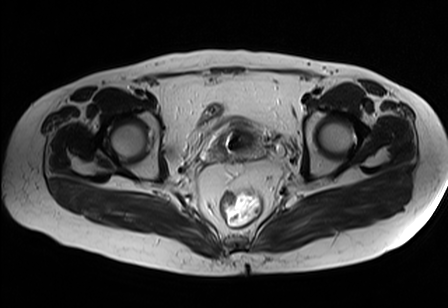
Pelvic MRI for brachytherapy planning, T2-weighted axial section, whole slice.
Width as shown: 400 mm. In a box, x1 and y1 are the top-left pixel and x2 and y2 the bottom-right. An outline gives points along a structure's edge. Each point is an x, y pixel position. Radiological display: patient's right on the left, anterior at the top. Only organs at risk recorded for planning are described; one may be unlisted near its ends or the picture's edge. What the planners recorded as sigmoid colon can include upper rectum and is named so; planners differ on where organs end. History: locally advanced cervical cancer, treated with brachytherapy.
The slice passes about 1 cm cranial to the center of the femoral heads. Organs at risk on this slice: the bladder, the rectum and both femoral heads. The rectum is 3.9 x 3.6 cm in width and depth here. The bladder and the rectum lie 61 mm apart at their closest.
Positions:
- Bladder: outline 212,102 219,102 223,107 223,111 217,116 209,118 200,126 199,126 196,123 196,121 206,109 206,107
- Rectum: outline 248,188 255,189 262,196 262,210 245,226 228,227 220,213 223,193 227,189 240,192
- Right femoral head: outline 122,125 136,126 144,135 143,147 133,156 123,156 112,144 114,132
- Left femoral head: outline 331,121 345,125 353,135 350,146 342,153 329,153 318,142 318,132